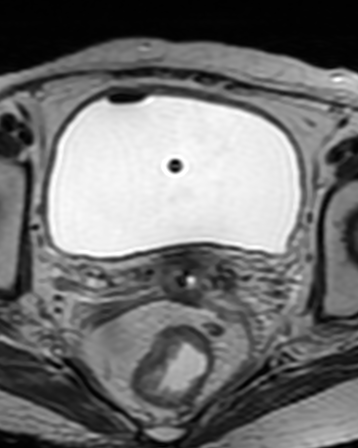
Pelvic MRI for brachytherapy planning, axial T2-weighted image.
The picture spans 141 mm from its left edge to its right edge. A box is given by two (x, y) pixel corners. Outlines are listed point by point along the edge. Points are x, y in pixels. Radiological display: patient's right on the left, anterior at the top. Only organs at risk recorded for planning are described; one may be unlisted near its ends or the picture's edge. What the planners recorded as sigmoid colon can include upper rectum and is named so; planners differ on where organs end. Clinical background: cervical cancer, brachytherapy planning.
This slice includes the urinary bladder and the rectum. The urinary bladder is 102 x 69 mm in width and depth on this image. The rectum is 32 x 34 mm in width and depth here.
[{"name": "urinary bladder", "at": "box (45, 86)-(305, 260)"}, {"name": "rectum", "at": "box (131, 322)-(212, 407)"}]